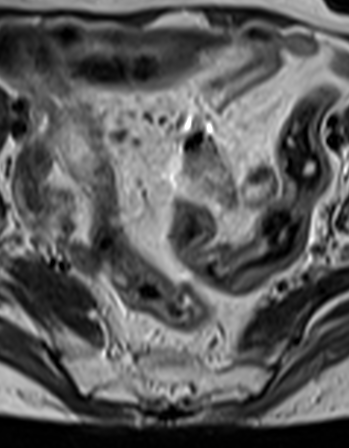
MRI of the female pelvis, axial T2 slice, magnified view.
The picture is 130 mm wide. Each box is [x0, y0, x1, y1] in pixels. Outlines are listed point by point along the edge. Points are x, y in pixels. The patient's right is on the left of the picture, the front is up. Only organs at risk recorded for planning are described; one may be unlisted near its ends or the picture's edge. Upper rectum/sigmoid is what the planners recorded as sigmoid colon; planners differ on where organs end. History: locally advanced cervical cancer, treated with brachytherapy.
This slice includes the upper rectum/sigmoid.
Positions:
- Upper rectum/sigmoid: outline 104,174 113,180 116,215 127,239 201,304 204,318 195,327 163,327 145,318 113,280 92,274 74,257 92,233